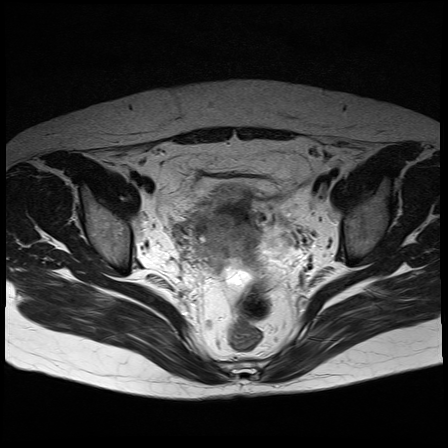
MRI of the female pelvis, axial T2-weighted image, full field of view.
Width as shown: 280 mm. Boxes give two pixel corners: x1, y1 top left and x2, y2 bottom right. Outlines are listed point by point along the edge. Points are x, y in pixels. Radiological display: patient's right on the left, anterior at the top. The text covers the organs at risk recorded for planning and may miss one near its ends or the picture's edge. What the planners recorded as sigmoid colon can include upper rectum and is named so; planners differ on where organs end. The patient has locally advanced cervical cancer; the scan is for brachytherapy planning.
Level: about 3.5 cm above the center of the femoral heads. The urinary bladder measures 5.6 x 1.7 cm (width x depth).
Urinary bladder: outline 200,171 204,174 263,174 276,183 279,190 273,195 258,195 245,184 229,183 201,197 191,190 191,185.
The rectum is seen at outline 252,287 262,290 268,304 266,315 261,320 252,322 261,331 262,339 251,350 238,350 230,346 227,331 239,299.